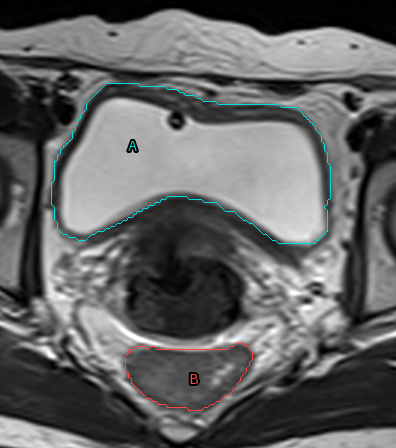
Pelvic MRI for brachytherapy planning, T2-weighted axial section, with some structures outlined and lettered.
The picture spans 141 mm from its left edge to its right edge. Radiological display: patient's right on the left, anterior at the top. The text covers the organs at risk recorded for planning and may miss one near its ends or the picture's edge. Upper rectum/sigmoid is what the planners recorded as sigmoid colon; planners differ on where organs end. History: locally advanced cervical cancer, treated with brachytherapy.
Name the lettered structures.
A: bladder
B: rectum
The rectum is 4.6 x 2.4 cm in width and depth here. A gap of 38 mm separates the bladder from the rectum on this image.